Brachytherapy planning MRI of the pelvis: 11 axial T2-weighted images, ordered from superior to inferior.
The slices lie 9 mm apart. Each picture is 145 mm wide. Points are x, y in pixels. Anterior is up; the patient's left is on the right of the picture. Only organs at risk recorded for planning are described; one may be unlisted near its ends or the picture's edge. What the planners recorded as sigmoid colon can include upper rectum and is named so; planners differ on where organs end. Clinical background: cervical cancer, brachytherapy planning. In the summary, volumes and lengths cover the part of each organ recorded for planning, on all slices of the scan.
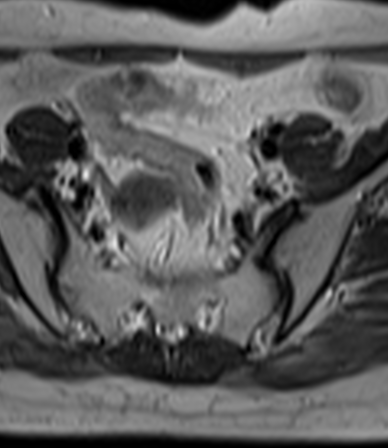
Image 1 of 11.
Points: upper rectum/sigmoid (109, 102). The upper rectum/sigmoid is seen across the midline.
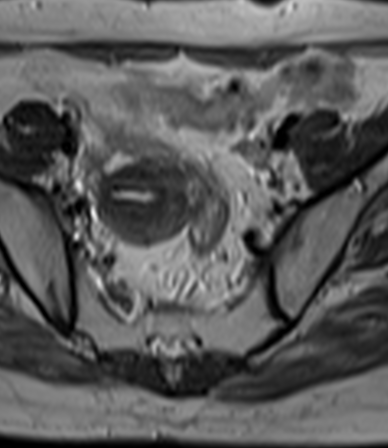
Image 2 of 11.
Points: upper rectum/sigmoid (213, 216). The upper rectum/sigmoid is seen to the patient's left of the midline.
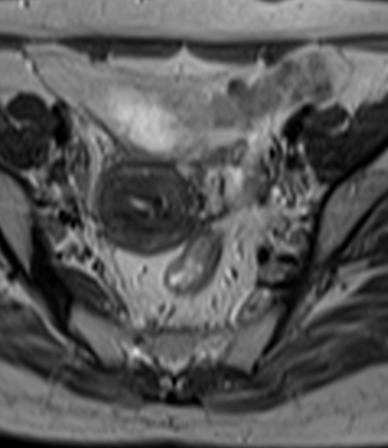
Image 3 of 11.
Points: urinary bladder (151, 125), rectum (193, 268). The urinary bladder measures 20 x 22 mm (width x depth). The rectum is 21 x 23 mm in width and depth here.
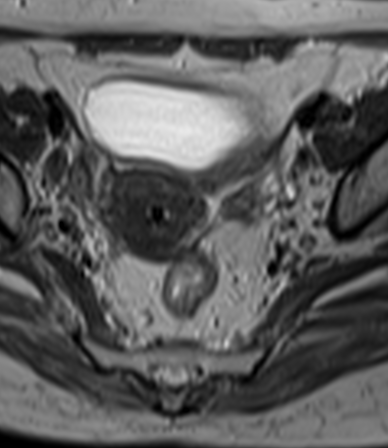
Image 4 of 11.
Points: urinary bladder (183, 125), rectum (187, 288). The rectum measures 20 x 22 mm (width x depth).
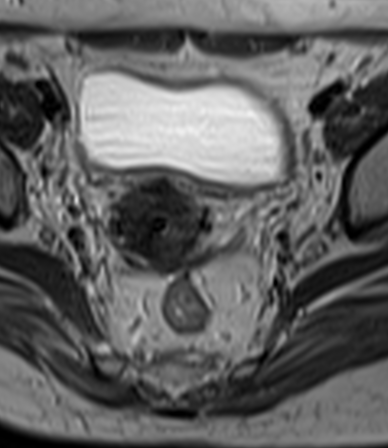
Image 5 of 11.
Points: urinary bladder (219, 131), rectum (187, 314). The rectum measures 16 x 22 mm (width x depth).
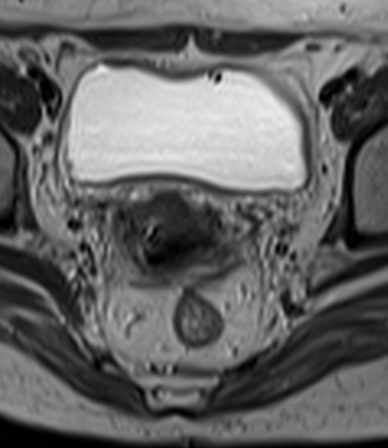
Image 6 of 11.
Points: urinary bladder (232, 128), rectum (196, 323). The urinary bladder is 96 x 51 mm in width and depth on this image.
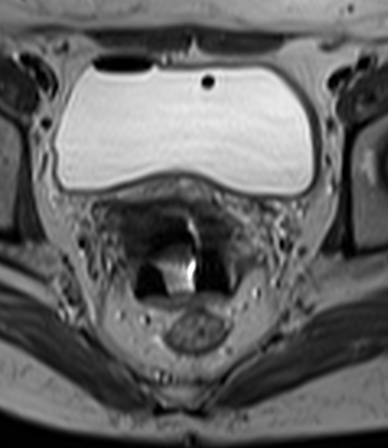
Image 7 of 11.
Points: urinary bladder (125, 118), rectum (196, 333). The rectum measures 24 x 18 mm (width x depth).
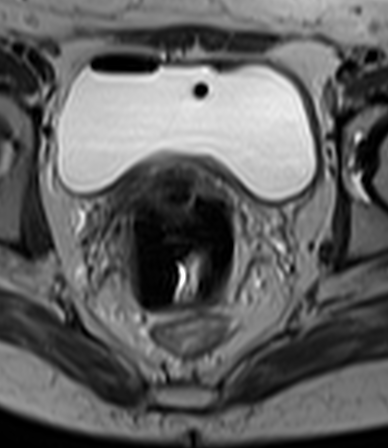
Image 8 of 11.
Points: urinary bladder (255, 122), rectum (190, 336). The rectum is 30 x 17 mm in width and depth here. The urinary bladder and the rectum lie 45 mm apart at their closest.
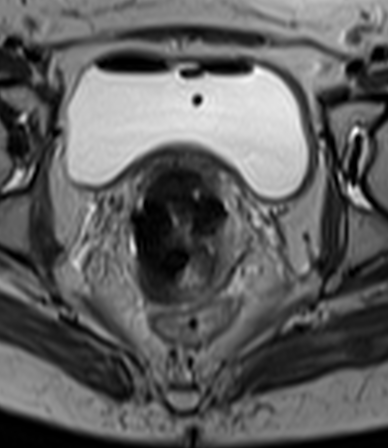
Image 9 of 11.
Points: urinary bladder (255, 115), rectum (200, 323). The urinary bladder is 95 x 55 mm in width and depth on this image. The rectum is 32 x 20 mm in width and depth here.
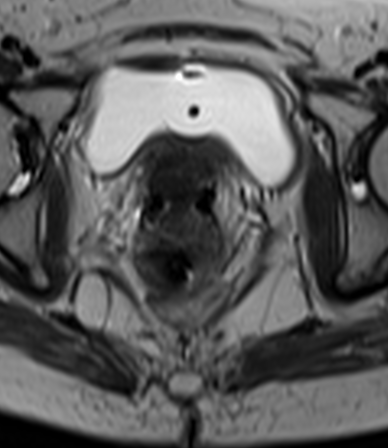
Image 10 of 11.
Points: urinary bladder (144, 92), rectum (177, 310). The urinary bladder measures 83 x 51 mm (width x depth).
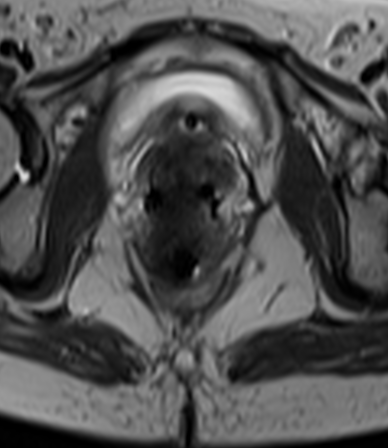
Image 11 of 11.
Points: urinary bladder (141, 92). The urinary bladder is 61 x 32 mm in width and depth on this image.
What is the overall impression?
The urinary bladder takes up about 227 mL and is 7.8 cm tall as recorded. Rectum, recorded part: about 22 mL over 7.2 cm. The recorded part of the upper rectum/sigmoid is 2.4 cm tall, about 17 mL. The rectum is deepest on image 3 (23 mm front to back).